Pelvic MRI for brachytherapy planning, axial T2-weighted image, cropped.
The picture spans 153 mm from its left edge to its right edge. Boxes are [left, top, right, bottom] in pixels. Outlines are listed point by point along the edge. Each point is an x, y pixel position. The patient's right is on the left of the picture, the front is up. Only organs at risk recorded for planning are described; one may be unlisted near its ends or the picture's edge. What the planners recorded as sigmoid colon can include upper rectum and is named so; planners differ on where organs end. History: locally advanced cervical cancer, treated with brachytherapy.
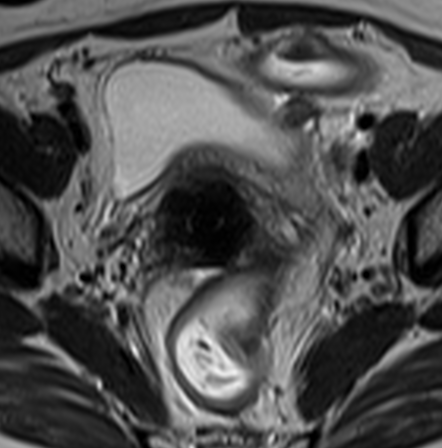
Organs at risk on this slice: the bladder and the upper rectum/sigmoid colon. The upper rectum/sigmoid colon is seen across the midline.
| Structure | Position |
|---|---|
| bladder | box [104, 54, 305, 198] |
| upper rectum/sigmoid colon | box [164, 268, 271, 406] |